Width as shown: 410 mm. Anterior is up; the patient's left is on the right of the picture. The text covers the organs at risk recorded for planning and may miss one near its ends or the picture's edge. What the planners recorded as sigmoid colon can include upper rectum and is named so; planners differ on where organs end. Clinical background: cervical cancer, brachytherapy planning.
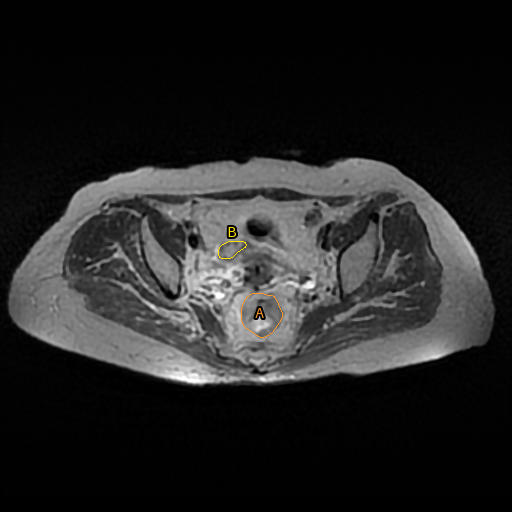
MRI of the female pelvis, T2-weighted axial section, with lettered outlines.
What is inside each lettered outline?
A: rectum
B: urinary bladder
Level: about 3.5 cm cranial to the center of the femoral heads.